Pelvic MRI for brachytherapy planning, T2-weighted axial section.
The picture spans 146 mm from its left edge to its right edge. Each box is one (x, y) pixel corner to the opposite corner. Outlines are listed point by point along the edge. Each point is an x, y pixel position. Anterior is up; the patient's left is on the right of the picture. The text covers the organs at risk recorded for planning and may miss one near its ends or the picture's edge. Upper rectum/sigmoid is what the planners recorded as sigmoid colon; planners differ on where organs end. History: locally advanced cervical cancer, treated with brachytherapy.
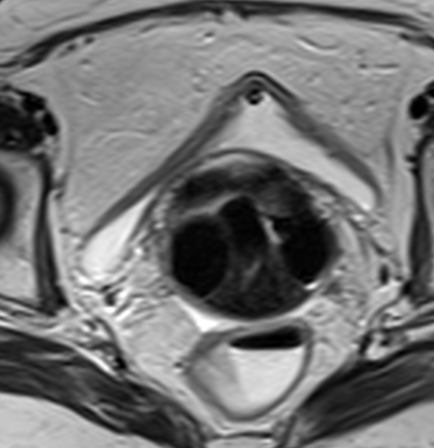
The bladder is 10.3 x 7.0 cm in width and depth on this image.
[{"name": "bladder", "at": "outline 244,75 262,75 287,87 317,127 373,173 379,207 373,213 360,213 290,161 256,148 225,148 198,161 176,179 145,216 127,253 105,281 81,281 75,271 75,253 90,225 124,191 164,164 201,124 216,96"}, {"name": "rectum", "at": "box (184, 316) to (309, 420)"}]